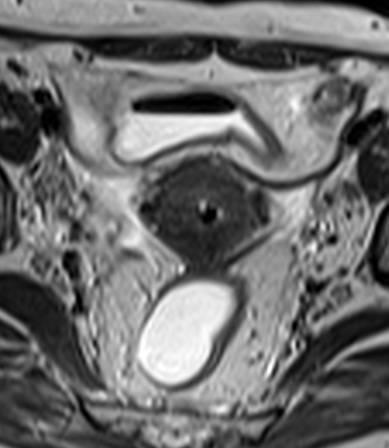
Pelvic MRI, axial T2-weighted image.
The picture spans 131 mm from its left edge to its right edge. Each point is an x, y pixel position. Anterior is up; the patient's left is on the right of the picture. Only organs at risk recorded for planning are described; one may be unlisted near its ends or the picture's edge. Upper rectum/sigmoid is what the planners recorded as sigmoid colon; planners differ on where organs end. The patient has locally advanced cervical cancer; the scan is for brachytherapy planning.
The rectum is 3.6 x 3.9 cm in width and depth here.
Positions:
- Rectum: (190, 328)